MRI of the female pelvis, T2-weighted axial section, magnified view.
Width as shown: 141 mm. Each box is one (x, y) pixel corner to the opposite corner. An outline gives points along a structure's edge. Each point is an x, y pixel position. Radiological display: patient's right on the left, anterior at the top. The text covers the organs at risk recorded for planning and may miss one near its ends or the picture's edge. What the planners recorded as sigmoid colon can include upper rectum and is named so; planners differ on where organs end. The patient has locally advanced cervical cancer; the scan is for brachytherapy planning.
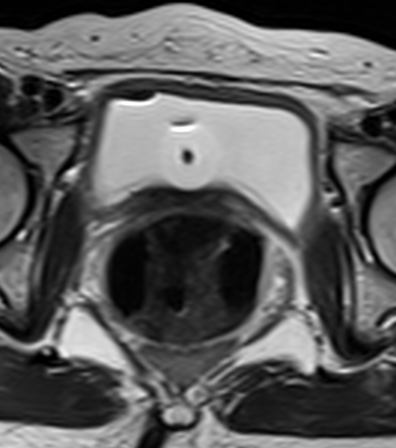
The rectum measures 3.4 x 1.6 cm (width x depth).
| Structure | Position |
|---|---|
| urinary bladder | outline 129,75 242,87 302,105 317,132 317,180 302,236 287,236 269,213 219,183 198,189 153,183 108,210 93,210 87,204 87,156 99,99 |
| rectum | outline 225,341 230,341 233,350 189,382 174,382 141,353 144,347 198,350 |